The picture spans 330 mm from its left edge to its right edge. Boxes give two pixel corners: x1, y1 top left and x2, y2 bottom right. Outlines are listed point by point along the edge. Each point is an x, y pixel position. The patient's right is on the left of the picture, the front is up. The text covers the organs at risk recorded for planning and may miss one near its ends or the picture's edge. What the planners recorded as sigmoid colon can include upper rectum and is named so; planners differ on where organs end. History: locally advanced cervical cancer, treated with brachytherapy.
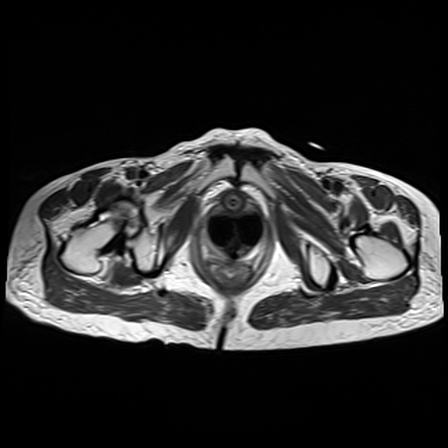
Pelvic MRI for brachytherapy planning, T2-weighted axial section, whole slice.
Level: about 2.5 cm below the center of the femoral heads. The rectum measures 33 x 21 mm (width x depth).
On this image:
- Rectum: box x1=206 y1=258 x2=250 y2=285